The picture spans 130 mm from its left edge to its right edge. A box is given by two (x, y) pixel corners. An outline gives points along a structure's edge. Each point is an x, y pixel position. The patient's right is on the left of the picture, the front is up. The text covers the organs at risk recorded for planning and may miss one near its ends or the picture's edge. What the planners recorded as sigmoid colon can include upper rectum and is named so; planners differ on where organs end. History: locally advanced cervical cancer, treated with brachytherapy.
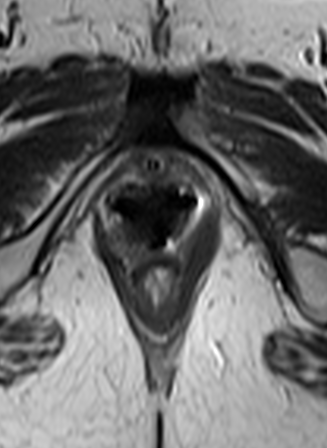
Pelvic MRI, T2-weighted axial section.
Organs at risk on this image: the rectum. The rectum is 22 x 20 mm in width and depth here.
The rectum occupies box (129, 261)-(185, 311).